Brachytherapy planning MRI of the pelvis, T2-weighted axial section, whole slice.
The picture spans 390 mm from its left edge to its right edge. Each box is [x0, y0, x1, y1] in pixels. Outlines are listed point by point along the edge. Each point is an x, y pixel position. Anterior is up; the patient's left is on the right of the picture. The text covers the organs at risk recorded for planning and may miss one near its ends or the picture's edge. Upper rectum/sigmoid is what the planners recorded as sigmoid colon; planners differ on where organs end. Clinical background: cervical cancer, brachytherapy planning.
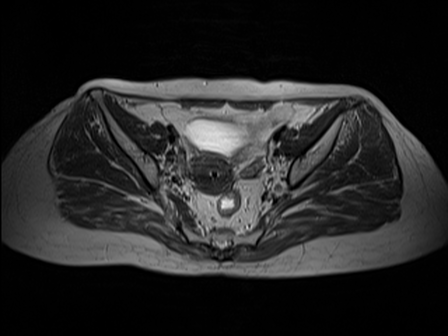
Level: about 5 cm cranial to the center of the femoral heads. This slice includes the urinary bladder and the rectum. The urinary bladder measures 59 x 35 mm (width x depth). The rectum measures 21 x 22 mm (width x depth).
Positions:
- Urinary bladder: box [185, 116, 251, 156]
- Rectum: box [217, 192, 240, 216]